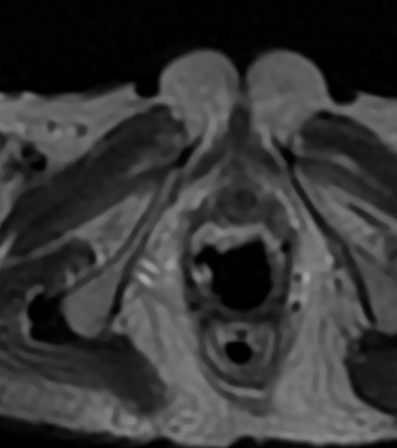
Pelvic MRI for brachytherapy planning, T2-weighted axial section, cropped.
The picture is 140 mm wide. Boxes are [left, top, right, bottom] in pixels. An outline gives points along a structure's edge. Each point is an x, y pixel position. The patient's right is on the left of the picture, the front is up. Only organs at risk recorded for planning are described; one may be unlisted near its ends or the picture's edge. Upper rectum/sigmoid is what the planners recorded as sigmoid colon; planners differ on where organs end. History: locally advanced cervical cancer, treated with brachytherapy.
The rectum is 25 x 27 mm in width and depth here.
The rectum occupies box [204, 313, 274, 388].